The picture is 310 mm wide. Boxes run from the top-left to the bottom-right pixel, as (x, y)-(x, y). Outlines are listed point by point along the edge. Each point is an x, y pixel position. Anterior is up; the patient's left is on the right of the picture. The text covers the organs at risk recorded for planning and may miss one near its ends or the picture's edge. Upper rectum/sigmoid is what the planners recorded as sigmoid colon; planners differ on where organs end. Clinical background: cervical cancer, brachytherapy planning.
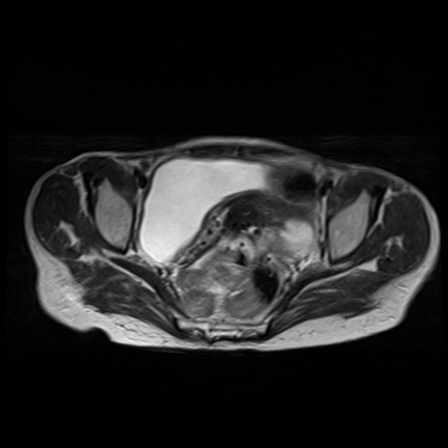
MRI of the female pelvis, axial T2 slice, whole slice.
This image is taken about 3 cm above the center of the femoral heads. Organs at risk on this image: the bladder and the rectum. This slice cuts the bladder in two places.
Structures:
- Bladder (part 1): outline (172, 157) (262, 160) (270, 167) (269, 186) (263, 192) (231, 193) (212, 205) (189, 241) (178, 248) (170, 261) (157, 263) (142, 247) (140, 214) (156, 168)
- Bladder (part 2): outline (289, 217) (301, 219) (312, 227) (312, 235) (308, 244) (296, 254) (282, 251) (277, 242) (277, 234) (282, 224)
- Rectum: outline (238, 240) (247, 241) (258, 258) (276, 255) (286, 263) (287, 272) (276, 298) (254, 317) (195, 312) (179, 286) (184, 269) (214, 249)